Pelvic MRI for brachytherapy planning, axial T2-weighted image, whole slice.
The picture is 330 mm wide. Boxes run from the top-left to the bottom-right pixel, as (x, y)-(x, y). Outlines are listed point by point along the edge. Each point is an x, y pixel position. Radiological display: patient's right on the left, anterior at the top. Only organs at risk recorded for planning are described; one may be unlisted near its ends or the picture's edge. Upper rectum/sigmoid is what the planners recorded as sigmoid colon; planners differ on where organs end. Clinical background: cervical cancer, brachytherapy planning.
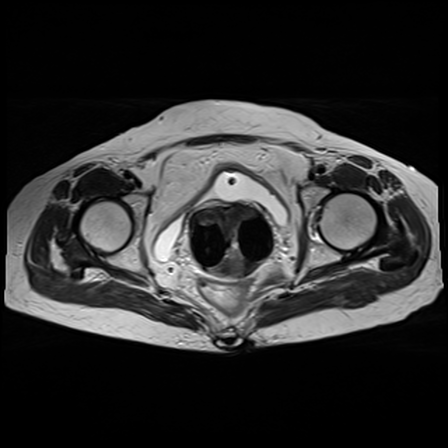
The slice passes near the center of the femoral heads. Organs at risk on this slice: the bladder, the rectum and both femoral heads. The rectum is 4.2 x 3.1 cm in width and depth here.
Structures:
- Bladder: outline (219, 163) (242, 164) (265, 179) (289, 212) (286, 226) (276, 226) (261, 203) (226, 202) (210, 198) (189, 213) (171, 256) (165, 262) (154, 262) (150, 255) (154, 235) (181, 206) (209, 182) (213, 168)
- Rectum: outline (198, 275) (217, 282) (240, 283) (251, 279) (252, 284) (245, 297) (242, 307) (235, 315) (233, 315) (214, 305) (200, 293) (196, 277)
- Right femoral head: outline (97, 202) (116, 203) (122, 206) (129, 216) (129, 237) (115, 251) (100, 249) (88, 244) (80, 234) (80, 220) (83, 214)
- Left femoral head: outline (338, 195) (359, 196) (367, 200) (375, 213) (375, 221) (371, 233) (350, 248) (342, 248) (329, 242) (319, 230) (319, 220) (325, 206)